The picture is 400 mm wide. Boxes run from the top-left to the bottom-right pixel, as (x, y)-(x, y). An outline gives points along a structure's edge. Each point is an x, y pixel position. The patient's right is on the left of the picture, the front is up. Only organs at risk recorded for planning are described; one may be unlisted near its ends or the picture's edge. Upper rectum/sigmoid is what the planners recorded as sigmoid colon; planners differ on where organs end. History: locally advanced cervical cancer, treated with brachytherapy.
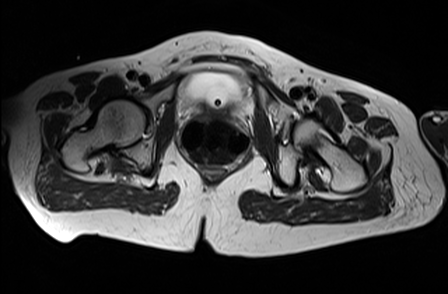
Pelvic MRI for brachytherapy planning, axial T2 slice, full field of view.
The slice passes about 2 cm below the center of the femoral heads. The bladder measures 52 x 36 mm (width x depth).
[{"name": "bladder", "at": "box (183, 69)-(241, 108)"}, {"name": "rectum", "at": "box (200, 168)-(229, 184)"}]